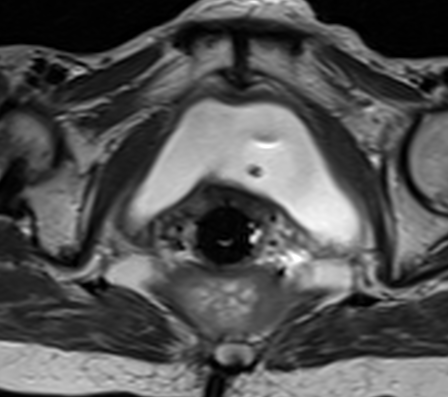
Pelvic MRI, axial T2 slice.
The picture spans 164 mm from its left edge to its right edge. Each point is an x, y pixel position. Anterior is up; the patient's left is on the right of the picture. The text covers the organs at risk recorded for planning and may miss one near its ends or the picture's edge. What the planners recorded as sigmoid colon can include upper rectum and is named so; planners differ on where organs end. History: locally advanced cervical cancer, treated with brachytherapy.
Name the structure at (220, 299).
Rectum.
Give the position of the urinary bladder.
(265, 146).
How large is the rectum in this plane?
The rectum measures 42 x 22 mm (width x depth).
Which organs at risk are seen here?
Organs at risk on this slice: the urinary bladder and the rectum.
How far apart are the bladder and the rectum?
The urinary bladder and the rectum lie 20 mm apart at their closest.